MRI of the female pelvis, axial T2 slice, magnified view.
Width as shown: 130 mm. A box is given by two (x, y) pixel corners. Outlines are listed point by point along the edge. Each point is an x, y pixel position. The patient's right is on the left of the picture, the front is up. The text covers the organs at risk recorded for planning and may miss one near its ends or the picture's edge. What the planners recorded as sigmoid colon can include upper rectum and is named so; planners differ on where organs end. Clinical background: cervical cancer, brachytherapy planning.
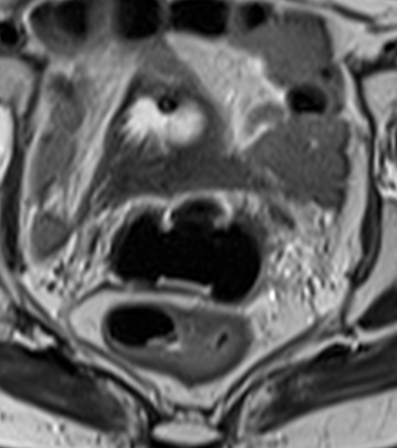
The bladder measures 3.2 x 2.8 cm (width x depth). The rectum is 4.9 x 2.7 cm in width and depth here. The bladder and the rectum lie 47 mm apart at their closest.
Bladder: outline (138, 75) (158, 78) (205, 102) (202, 138) (179, 158) (118, 158) (112, 152) (115, 112).
Rectum: outline (128, 302) (179, 306) (202, 316) (245, 316) (252, 322) (252, 332) (239, 356) (215, 379) (182, 383) (155, 366) (125, 363) (108, 349) (108, 312).